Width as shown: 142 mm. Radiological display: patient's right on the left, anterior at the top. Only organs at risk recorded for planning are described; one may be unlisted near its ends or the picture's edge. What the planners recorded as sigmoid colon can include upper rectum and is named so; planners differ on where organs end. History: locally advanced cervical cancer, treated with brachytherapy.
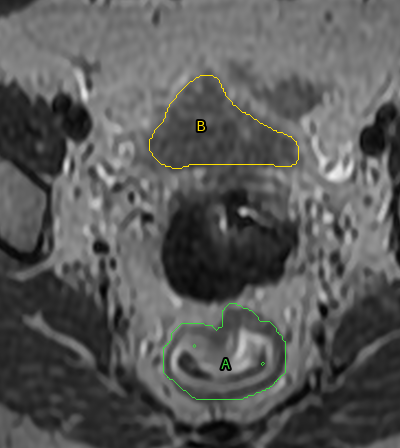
Brachytherapy planning MRI of the pelvis, T2-weighted axial section, with lettered outlines.
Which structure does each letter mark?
A: rectum
B: bladder
The rectum measures 44 x 34 mm (width x depth).